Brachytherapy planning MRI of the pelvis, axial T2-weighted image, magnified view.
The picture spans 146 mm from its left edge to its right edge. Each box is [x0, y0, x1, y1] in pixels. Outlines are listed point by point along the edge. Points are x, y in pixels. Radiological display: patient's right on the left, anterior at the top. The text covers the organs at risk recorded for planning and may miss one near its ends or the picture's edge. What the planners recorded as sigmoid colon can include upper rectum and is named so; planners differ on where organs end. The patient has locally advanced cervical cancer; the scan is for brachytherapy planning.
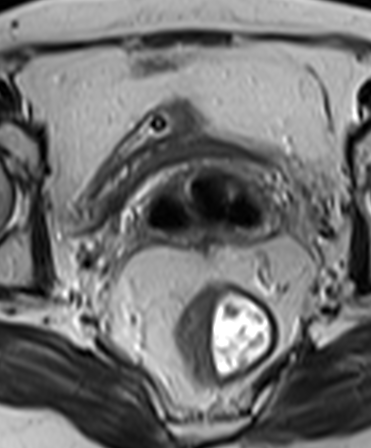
The bladder is 8.1 x 5.2 cm in width and depth on this image. The bladder and the rectum lie 47 mm apart at their closest.
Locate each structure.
Bladder: outline 176,100 195,106 205,116 211,135 240,144 268,147 275,157 268,163 186,160 157,170 135,182 90,224 77,230 71,224 74,208 97,182 128,132 144,116.
The rectum occupies box [172, 280, 276, 384].